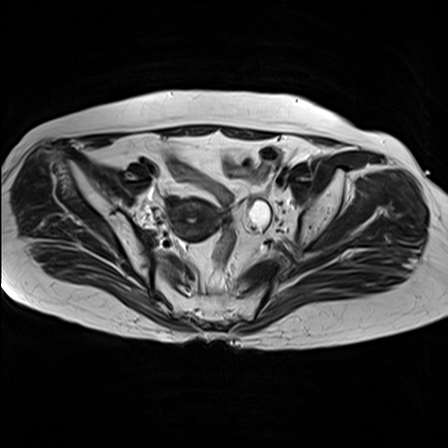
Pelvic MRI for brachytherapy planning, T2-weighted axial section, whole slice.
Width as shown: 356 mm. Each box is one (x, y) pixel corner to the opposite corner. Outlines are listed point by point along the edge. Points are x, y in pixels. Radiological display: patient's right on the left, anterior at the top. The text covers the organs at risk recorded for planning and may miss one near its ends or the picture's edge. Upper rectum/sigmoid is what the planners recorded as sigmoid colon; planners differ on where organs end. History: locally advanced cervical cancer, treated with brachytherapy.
Level: about 4 cm cranial to the center of the femoral heads. This slice includes the upper rectum/sigmoid colon. The upper rectum/sigmoid colon lies across the midline.
Positions:
- Upper rectum/sigmoid colon: outline 171,156 179,158 231,193 233,226 235,230 235,238 231,252 224,263 226,291 220,298 212,296 206,289 206,273 223,228 220,202 209,189 189,181 177,181 167,167 167,161